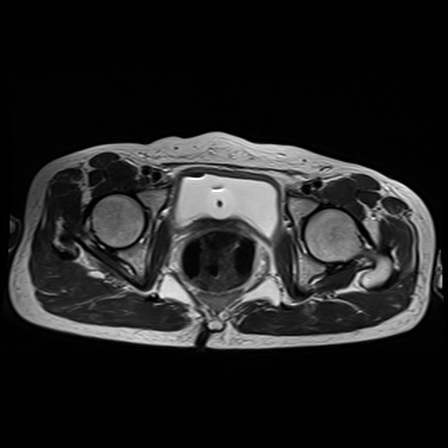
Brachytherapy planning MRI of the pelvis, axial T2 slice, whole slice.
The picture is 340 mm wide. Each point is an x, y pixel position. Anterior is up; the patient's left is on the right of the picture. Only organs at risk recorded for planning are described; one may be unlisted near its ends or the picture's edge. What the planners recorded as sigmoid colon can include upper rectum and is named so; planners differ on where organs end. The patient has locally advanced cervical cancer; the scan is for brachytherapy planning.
The slice passes about 0.5 cm caudal to the center of the femoral heads. Organs at risk on this image: the urinary bladder, the rectum and the right femoral head. The urinary bladder measures 8.3 x 6.0 cm (width x depth). The rectum is 3.4 x 1.6 cm in width and depth here.
The urinary bladder lies at (200, 192).
The rectum is seen at (216, 301).
The right femoral head is seen at (118, 220).